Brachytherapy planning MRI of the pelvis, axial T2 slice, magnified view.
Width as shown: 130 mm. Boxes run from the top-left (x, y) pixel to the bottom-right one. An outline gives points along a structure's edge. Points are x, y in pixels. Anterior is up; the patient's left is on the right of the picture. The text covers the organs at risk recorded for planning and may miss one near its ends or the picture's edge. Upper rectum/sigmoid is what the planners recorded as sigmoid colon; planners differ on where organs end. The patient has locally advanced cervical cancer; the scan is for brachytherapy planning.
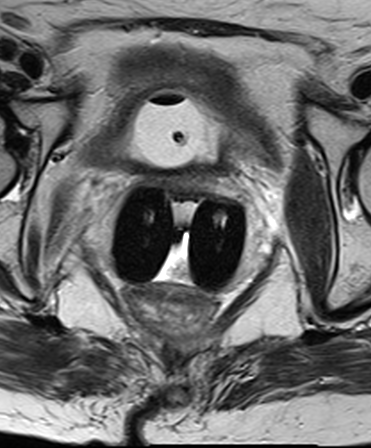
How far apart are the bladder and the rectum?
The urinary bladder and the rectum lie 40 mm apart at their closest.
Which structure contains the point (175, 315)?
Rectum.
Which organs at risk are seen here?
Organs at risk on this image: the urinary bladder and the rectum.
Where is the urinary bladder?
Outline 131,47 191,47 229,63 279,140 279,165 248,157 234,174 81,165 77,150 116,109 109,70.
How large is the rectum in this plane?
The rectum measures 33 x 19 mm (width x depth).